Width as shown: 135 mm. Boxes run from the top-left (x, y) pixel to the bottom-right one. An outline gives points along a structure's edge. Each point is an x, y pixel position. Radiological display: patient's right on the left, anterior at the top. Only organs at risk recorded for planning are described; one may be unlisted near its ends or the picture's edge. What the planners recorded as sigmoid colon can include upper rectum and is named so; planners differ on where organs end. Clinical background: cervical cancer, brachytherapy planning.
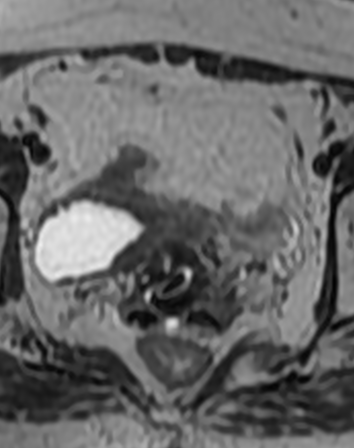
Brachytherapy planning MRI of the pelvis, T2-weighted axial section, close-up.
The urinary bladder is 102 x 53 mm in width and depth on this image. The rectum is 28 x 20 mm in width and depth here.
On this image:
- Urinary bladder: outline 124,144 148,158 138,175 144,193 251,218 259,204 269,202 296,218 296,238 286,249 261,251 238,234 165,236 101,277 37,277 33,245 46,206 58,193 97,179
- Rectum: outline 148,333 167,335 204,347 210,355 208,366 200,376 185,384 158,382 138,355 138,343